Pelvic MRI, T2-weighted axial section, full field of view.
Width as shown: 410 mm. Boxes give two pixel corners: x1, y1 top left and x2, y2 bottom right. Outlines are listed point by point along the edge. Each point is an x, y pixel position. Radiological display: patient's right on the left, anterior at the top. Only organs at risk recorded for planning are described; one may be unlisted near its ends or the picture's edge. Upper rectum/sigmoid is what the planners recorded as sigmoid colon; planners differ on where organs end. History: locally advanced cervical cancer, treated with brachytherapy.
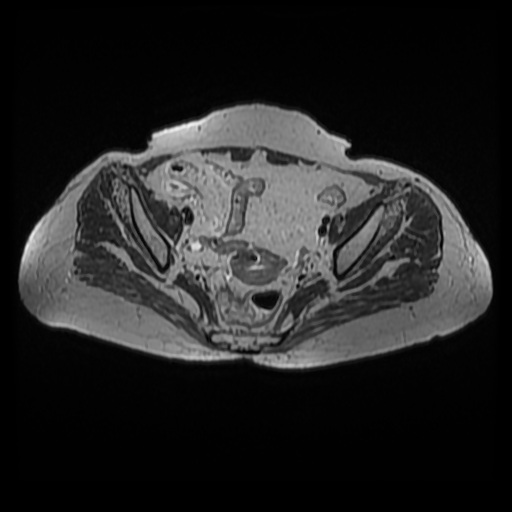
The slice passes about 4.5 cm above the center of the femoral heads. The upper rectum/sigmoid is seen across the midline.
[{"name": "upper rectum/sigmoid", "at": "outline 226,287 236,298 244,297 254,289 274,287 281,295 281,302 272,318 262,325 245,327 231,324 224,321 213,298 215,291"}]